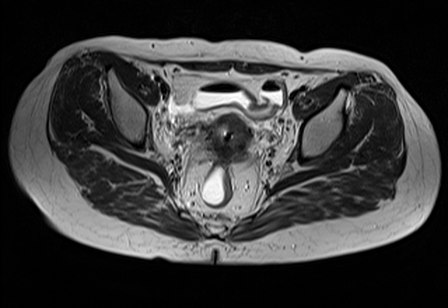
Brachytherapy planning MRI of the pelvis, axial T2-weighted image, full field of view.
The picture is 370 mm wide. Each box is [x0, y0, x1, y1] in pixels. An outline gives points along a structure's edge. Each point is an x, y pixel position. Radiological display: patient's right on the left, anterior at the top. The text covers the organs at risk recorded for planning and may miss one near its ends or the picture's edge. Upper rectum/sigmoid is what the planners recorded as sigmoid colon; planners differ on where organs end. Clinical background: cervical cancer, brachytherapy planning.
Level: about 3.5 cm above the center of the femoral heads. The rectum measures 25 x 39 mm (width x depth).
The rectum occupies outline 216,160 220,160 226,165 231,181 231,195 227,203 223,206 210,206 202,198 202,185 205,177.